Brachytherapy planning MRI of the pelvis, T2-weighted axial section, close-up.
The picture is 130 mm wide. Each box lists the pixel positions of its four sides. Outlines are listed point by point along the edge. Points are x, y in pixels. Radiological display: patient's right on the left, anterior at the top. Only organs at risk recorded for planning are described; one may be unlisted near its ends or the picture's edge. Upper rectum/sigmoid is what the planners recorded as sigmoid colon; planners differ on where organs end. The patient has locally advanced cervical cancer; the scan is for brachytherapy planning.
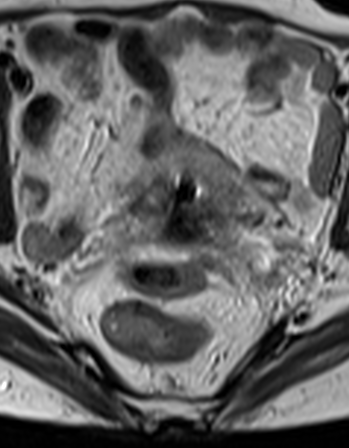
This slice includes the urinary bladder, the rectum and the upper rectum/sigmoid. The urinary bladder is 7 x 7 mm in width and depth on this image. The upper rectum/sigmoid lies across the midline.
The urinary bladder occupies box left=126, top=94, right=143, bottom=111.
The rectum occupies outline (118, 298) (145, 301) (171, 318) (204, 321) (210, 345) (186, 365) (148, 365) (121, 354) (101, 333) (101, 312).
Upper rectum/sigmoid: outline (204, 254) (215, 260) (215, 280) (183, 304) (154, 304) (121, 277) (136, 265) (186, 265).